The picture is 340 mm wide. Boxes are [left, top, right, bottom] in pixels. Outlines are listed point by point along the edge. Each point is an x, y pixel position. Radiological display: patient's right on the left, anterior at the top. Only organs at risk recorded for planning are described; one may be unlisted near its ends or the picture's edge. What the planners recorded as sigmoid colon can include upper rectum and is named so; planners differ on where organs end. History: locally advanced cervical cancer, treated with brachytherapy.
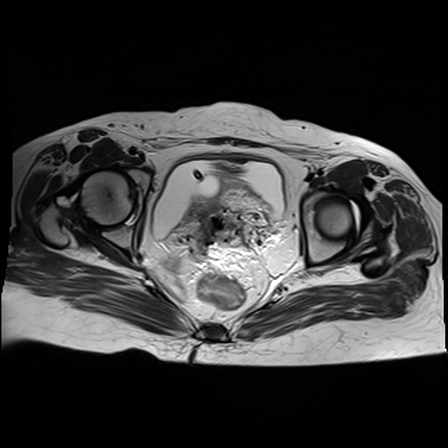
Pelvic MRI for brachytherapy planning, axial T2 slice.
Level: near the widest part of the femoral heads. Organs at risk on this slice: the urinary bladder, the rectum and both femoral heads. The urinary bladder is 103 x 67 mm in width and depth on this image. The urinary bladder and the rectum lie 41 mm apart at their closest.
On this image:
- Urinary bladder: outline 199,153 254,154 273,161 284,175 284,214 275,224 270,224 266,220 268,209 256,195 245,189 233,189 198,202 184,214 165,240 157,238 151,233 151,213 165,178 178,161
- Rectum: outline 207,275 234,279 244,289 242,303 237,308 220,308 203,300 199,296 199,284
- Right femoral head: outline 104,171 118,172 123,178 130,195 129,210 121,219 109,224 95,223 84,212 81,205 81,189 84,182 94,174
- Left femoral head: outline 331,202 343,205 350,216 347,230 339,235 326,235 319,226 321,212